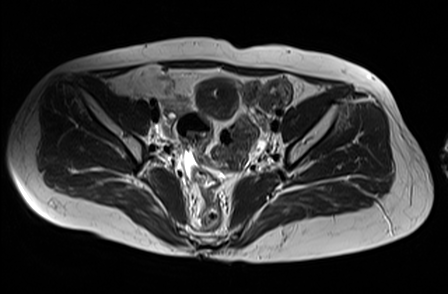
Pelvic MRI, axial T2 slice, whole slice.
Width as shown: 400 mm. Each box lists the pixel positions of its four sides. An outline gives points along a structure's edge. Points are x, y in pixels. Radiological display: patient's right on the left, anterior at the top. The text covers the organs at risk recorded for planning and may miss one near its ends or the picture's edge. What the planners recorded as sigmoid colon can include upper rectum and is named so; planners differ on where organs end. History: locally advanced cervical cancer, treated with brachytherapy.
Level: about 5 cm above the center of the femoral heads.
[{"name": "upper rectum/sigmoid colon", "at": "box left=178, top=113, right=222, bottom=230"}]